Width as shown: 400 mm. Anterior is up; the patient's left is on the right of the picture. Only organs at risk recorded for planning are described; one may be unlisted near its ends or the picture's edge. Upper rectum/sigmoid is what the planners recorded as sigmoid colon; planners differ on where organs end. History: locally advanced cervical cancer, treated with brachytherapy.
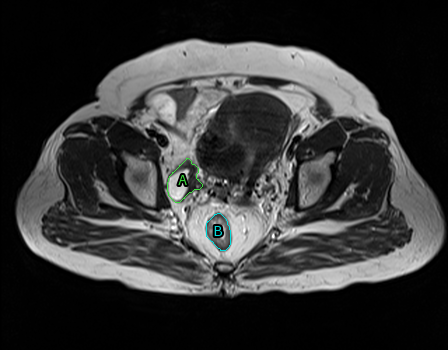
Pelvic MRI for brachytherapy planning, axial T2-weighted image, with lettered outlines.
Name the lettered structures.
A: bladder
B: rectum
The slice passes about 2 cm cranial to the center of the femoral heads.